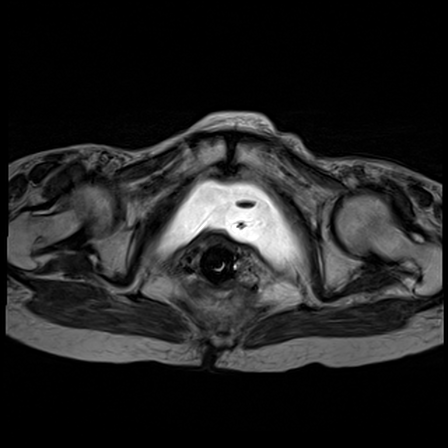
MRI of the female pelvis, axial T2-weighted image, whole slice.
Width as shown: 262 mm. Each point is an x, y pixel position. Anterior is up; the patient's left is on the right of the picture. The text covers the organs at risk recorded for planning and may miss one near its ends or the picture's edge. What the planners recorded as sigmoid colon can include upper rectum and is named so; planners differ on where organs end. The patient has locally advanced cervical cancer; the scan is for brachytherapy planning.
This image is taken about 1 cm below the center of the femoral heads.
Structures:
- Urinary bladder: (233, 200)
- Rectum: (228, 308)